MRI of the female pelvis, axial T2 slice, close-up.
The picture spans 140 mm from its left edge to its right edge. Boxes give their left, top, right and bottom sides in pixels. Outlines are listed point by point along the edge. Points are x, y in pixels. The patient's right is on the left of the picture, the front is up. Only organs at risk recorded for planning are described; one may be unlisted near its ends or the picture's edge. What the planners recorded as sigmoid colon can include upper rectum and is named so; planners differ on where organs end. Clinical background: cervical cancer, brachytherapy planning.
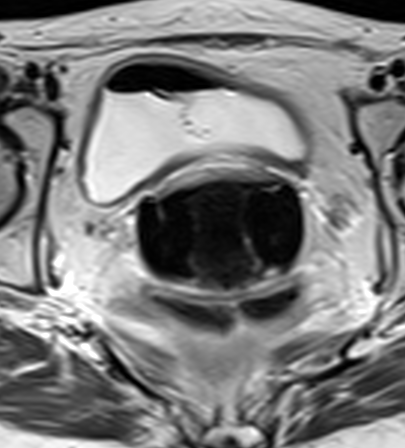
The bladder measures 79 x 52 mm (width x depth). A gap of 32 mm separates the bladder from the rectum on this image.
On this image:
- Bladder: outline (129, 58) (189, 58) (275, 93) (305, 129) (305, 174) (293, 177) (252, 156) (225, 153) (168, 165) (108, 204) (88, 201) (82, 153) (91, 111) (105, 76)
- Rectum: outline (287, 275) (305, 278) (311, 293) (308, 311) (264, 353) (249, 374) (234, 380) (198, 377) (183, 356) (159, 341) (135, 314) (138, 296) (147, 287) (165, 293) (246, 296)